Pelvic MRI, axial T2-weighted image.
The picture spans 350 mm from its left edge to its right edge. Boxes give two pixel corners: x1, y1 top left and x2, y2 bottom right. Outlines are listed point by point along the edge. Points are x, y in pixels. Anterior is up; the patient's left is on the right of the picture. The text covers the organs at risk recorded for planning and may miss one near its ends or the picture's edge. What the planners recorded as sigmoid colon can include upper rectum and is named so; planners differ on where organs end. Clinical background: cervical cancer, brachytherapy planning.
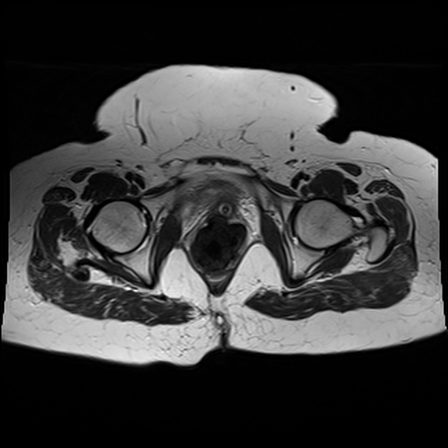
This image is taken near the widest part of the femoral heads. This slice includes the bladder and both femoral heads.
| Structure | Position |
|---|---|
| bladder | outline 209,181 224,181 231,184 240,192 238,199 234,202 227,202 223,199 209,199 200,203 189,214 181,214 181,203 198,186 |
| right femoral head | outline 111,202 130,203 144,216 143,235 128,251 109,249 101,245 91,233 94,219 |
| left femoral head | outline 311,200 324,200 342,210 347,217 350,228 331,245 308,244 297,231 297,216 301,207 |